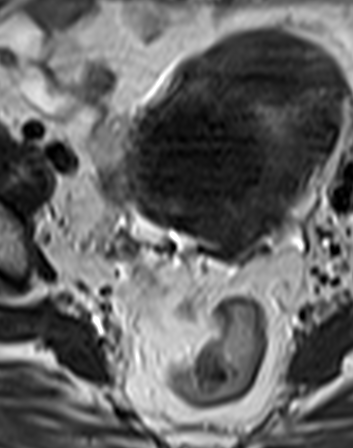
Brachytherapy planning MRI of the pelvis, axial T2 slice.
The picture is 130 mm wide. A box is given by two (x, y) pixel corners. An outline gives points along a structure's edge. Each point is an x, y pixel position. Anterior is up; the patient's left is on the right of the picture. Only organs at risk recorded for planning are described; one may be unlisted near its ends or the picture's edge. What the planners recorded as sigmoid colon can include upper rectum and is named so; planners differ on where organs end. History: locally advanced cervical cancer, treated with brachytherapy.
The rectum measures 3.9 x 4.1 cm (width x depth).
The rectum occupies box (163, 296)-(268, 407).